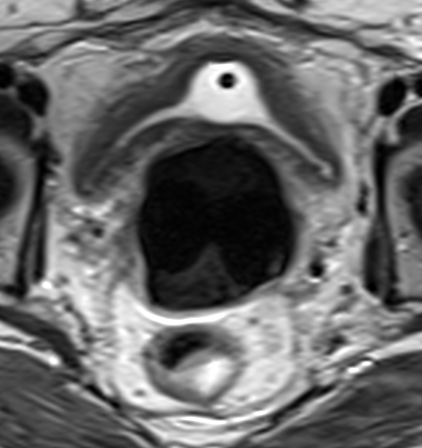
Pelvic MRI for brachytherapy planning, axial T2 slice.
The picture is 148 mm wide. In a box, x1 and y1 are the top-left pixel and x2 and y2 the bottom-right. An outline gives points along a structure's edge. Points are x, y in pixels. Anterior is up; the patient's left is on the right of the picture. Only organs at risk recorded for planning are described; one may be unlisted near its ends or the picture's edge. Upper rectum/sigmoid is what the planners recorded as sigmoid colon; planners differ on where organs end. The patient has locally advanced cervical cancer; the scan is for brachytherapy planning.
The bladder measures 9.6 x 5.6 cm (width x depth).
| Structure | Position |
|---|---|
| bladder | outline 198,39 245,39 277,54 342,160 339,180 321,180 254,124 186,118 130,151 101,192 74,192 71,154 89,116 124,83 168,66 |
| rectum | box x1=141 y1=323 x2=246 y2=404 |